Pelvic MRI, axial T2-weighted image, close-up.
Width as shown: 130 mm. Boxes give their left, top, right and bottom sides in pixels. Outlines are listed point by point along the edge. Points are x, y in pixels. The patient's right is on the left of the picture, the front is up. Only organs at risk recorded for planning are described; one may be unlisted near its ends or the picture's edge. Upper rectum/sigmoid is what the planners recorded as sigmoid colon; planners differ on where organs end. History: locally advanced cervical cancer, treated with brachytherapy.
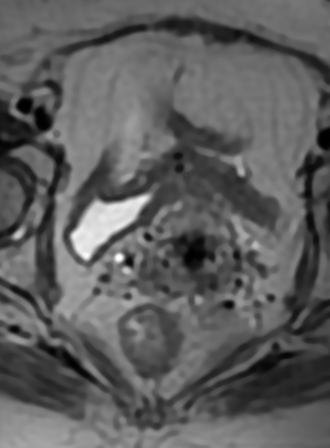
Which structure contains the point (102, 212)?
Urinary bladder.
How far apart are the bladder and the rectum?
The urinary bladder and the rectum lie 25 mm apart at their closest.
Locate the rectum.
Outline (142, 304) (174, 310) (180, 325) (180, 340) (174, 355) (168, 365) (151, 378) (144, 378) (136, 372) (121, 336) (123, 318).
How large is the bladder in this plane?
The urinary bladder is 85 x 60 mm in width and depth on this image.
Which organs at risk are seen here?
This slice includes the urinary bladder and the rectum.